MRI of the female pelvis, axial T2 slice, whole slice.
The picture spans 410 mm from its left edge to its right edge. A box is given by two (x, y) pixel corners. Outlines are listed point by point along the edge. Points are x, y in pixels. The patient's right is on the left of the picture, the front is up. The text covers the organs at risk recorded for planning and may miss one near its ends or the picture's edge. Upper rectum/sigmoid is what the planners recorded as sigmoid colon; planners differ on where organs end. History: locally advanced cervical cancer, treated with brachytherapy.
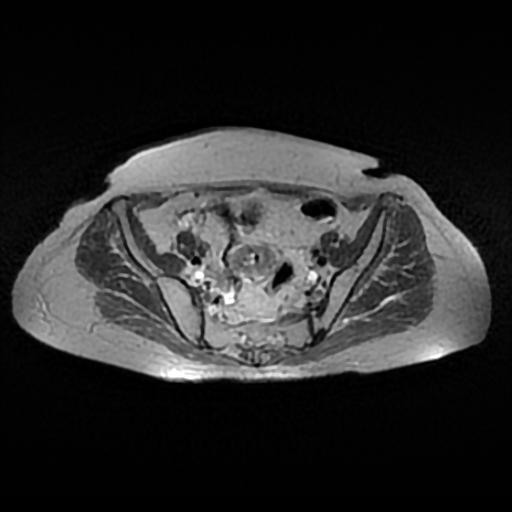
The slice passes about 6 cm above the center of the femoral heads. The upper rectum/sigmoid colon lies to the patient's left of the midline.
The upper rectum/sigmoid colon is seen at outline (286, 259) (294, 263) (295, 265) (296, 268) (295, 278) (279, 294) (274, 297) (270, 297) (265, 292) (265, 286) (267, 282) (274, 275) (278, 267).